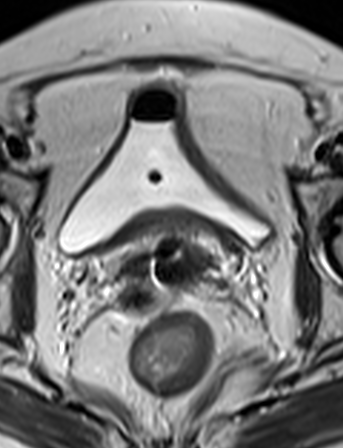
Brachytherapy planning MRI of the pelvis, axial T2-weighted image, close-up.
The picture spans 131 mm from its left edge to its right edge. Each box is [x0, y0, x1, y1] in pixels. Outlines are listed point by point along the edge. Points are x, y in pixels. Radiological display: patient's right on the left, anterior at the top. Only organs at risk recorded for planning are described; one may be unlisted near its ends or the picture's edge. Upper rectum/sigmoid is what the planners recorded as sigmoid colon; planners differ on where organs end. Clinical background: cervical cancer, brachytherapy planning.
This slice includes the bladder and the rectum.
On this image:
- Bladder: outline 158,78 181,87 204,156 264,213 273,233 253,247 204,216 167,213 144,218 98,250 61,256 55,233 81,184 124,133 130,95
- Rectum: outline 167,310 190,310 210,330 207,367 201,379 181,396 161,396 147,390 130,367 130,353 138,333